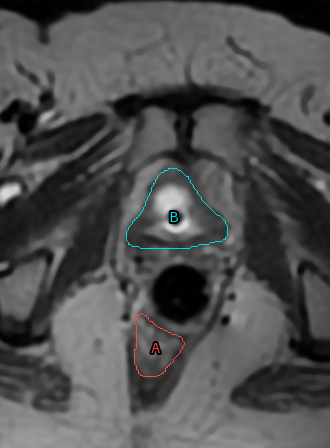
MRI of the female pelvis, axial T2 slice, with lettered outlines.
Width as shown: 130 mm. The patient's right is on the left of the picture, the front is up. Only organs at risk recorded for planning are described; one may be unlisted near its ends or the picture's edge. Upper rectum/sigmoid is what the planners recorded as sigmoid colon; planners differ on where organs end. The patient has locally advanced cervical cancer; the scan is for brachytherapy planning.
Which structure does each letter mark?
A: rectum
B: urinary bladder